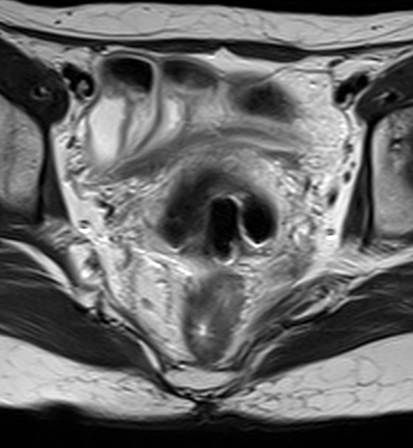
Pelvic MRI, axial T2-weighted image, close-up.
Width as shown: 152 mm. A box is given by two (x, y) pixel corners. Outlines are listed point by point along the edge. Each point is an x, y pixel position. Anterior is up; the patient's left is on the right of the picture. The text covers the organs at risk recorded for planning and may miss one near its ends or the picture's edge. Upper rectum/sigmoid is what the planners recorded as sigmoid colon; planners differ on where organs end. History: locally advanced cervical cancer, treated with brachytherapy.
The rectum measures 2.1 x 3.3 cm (width x depth).
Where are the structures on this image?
The rectum lies at outline (227, 275) (243, 279) (240, 320) (227, 351) (215, 361) (202, 361) (189, 346) (189, 310) (208, 282).